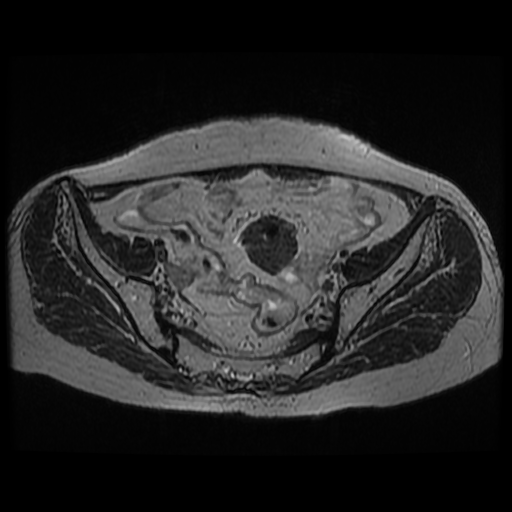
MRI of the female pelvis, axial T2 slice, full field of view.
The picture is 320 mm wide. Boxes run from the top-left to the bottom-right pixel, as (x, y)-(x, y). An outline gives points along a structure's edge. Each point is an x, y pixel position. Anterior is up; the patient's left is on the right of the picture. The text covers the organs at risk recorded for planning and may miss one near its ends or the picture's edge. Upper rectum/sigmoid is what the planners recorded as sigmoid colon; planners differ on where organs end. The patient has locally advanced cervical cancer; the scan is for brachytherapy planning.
This image is taken about 5.5 cm above the center of the femoral heads. Organs at risk on this image: the upper rectum/sigmoid. The upper rectum/sigmoid lies across the midline.
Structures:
- Upper rectum/sigmoid: outline (217, 272) (236, 279) (242, 274) (251, 274) (262, 283) (287, 292) (296, 301) (294, 316) (282, 329) (276, 332) (266, 334) (257, 333) (252, 328) (252, 321) (258, 312) (257, 308) (249, 306) (239, 299) (223, 294) (200, 293) (197, 291) (196, 286) (199, 282) (208, 279)